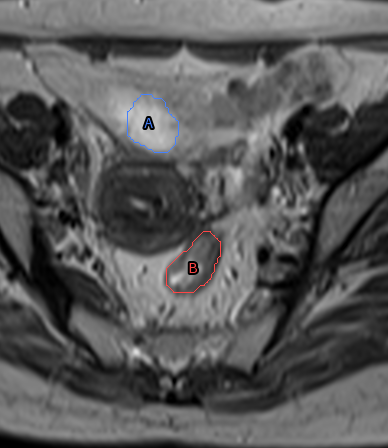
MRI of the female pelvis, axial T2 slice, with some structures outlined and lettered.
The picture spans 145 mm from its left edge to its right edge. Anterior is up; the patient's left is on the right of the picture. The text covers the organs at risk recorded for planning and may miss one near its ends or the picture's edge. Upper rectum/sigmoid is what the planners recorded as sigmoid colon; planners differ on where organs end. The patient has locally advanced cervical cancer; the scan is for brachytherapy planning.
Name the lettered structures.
A: urinary bladder
B: rectum
The urinary bladder is 20 x 22 mm in width and depth on this image. The rectum measures 21 x 23 mm (width x depth).